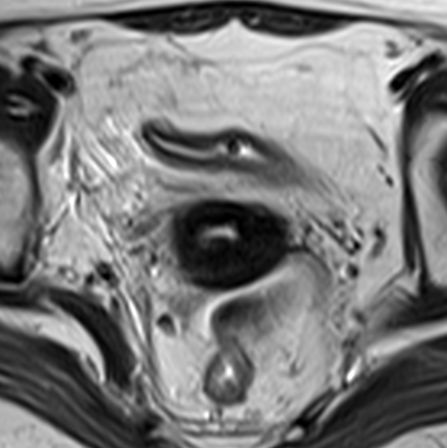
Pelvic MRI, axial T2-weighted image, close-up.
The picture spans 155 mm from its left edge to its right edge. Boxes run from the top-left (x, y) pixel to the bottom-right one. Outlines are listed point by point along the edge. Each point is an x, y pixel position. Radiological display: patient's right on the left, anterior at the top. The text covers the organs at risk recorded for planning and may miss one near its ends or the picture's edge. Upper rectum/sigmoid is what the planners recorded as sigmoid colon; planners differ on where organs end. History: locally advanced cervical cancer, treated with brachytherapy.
Organs at risk on this image: the bladder and the rectum. The bladder measures 57 x 24 mm (width x depth). The rectum measures 36 x 51 mm (width x depth). A gap of 28 mm separates the bladder from the rectum on this image.
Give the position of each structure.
The bladder occupies box (138, 116) to (302, 186).
The rectum is seen at box (206, 264) to (308, 411).